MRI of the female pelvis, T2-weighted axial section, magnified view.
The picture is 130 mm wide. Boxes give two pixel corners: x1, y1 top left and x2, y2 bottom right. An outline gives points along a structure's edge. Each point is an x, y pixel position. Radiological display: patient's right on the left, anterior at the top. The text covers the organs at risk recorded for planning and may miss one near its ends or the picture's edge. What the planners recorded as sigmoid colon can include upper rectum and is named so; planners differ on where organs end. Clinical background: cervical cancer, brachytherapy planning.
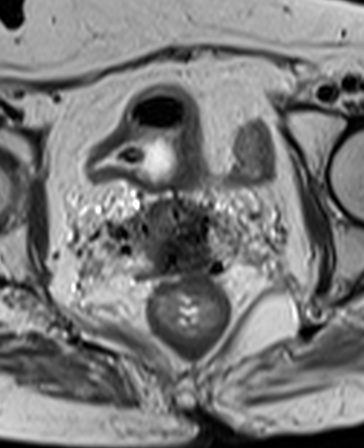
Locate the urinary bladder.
Outline 146,85 177,85 195,99 206,157 198,180 149,183 131,175 96,177 88,169 91,151 117,128 128,96.
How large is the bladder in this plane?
The urinary bladder measures 43 x 36 mm (width x depth).
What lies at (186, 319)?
Rectum.
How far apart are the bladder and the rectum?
The urinary bladder and the rectum lie 36 mm apart at their closest.
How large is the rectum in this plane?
The rectum is 28 x 27 mm in width and depth here.